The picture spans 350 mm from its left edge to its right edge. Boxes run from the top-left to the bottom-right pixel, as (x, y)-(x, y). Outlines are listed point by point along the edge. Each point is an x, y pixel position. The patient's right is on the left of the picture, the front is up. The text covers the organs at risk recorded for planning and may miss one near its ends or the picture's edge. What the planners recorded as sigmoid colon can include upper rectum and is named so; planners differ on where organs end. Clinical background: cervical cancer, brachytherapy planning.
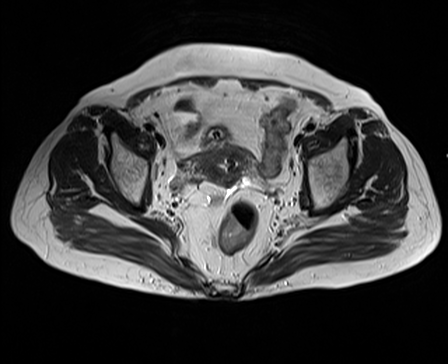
MRI of the female pelvis, axial T2 slice, whole slice.
Level: about 3 cm cranial to the center of the femoral heads. The bladder is 23 x 16 mm in width and depth on this image. The rectum measures 32 x 42 mm (width x depth).
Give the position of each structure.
The bladder occupies outline (216, 125) (224, 125) (227, 128) (228, 135) (220, 140) (213, 140) (203, 144) (200, 142) (200, 139) (212, 126).
The rectum is seen at outline (235, 202) (248, 202) (258, 212) (258, 217) (247, 242) (234, 254) (227, 254) (219, 242) (220, 223).